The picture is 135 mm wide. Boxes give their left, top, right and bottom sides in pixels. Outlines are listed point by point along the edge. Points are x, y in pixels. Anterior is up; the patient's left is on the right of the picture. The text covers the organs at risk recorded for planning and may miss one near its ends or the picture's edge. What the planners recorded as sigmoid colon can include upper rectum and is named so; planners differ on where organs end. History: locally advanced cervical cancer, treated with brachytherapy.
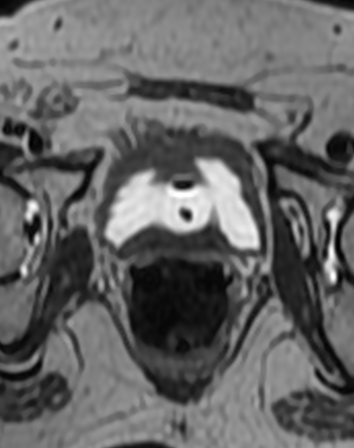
Pelvic MRI, axial T2 slice, cropped.
Organs at risk on this slice: the urinary bladder. The urinary bladder measures 65 x 50 mm (width x depth).
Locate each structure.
The urinary bladder lies at outline (150, 124) (222, 138) (249, 152) (263, 222) (263, 241) (255, 251) (169, 241) (117, 253) (101, 243) (95, 210) (109, 169).